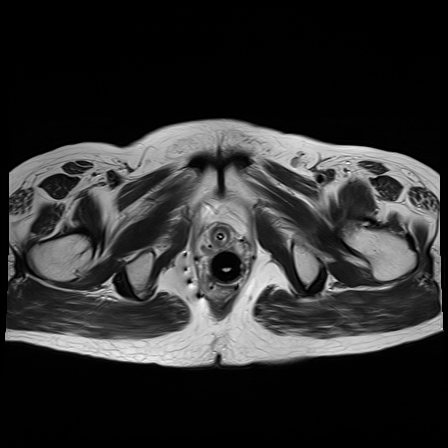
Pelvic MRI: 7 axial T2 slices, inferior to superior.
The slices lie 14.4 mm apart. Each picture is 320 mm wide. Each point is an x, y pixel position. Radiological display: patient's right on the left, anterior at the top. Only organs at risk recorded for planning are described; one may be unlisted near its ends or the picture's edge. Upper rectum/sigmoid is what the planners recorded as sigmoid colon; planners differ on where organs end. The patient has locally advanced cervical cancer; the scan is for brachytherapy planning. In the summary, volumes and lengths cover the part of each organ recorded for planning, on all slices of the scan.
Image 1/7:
The slice passes about 3.5 cm caudal to the center of the femoral heads. Points: urinary bladder (237, 215), rectum (221, 292).
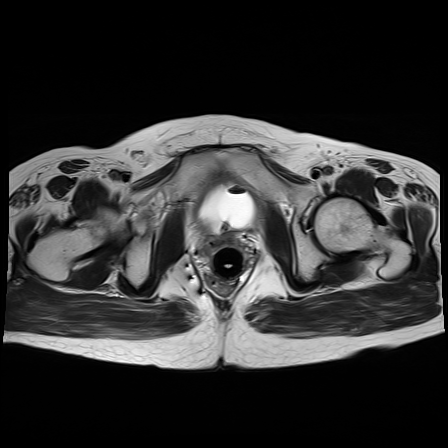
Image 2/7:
The slice passes about 2 cm caudal to the center of the femoral heads. Points: urinary bladder (227, 203), rectum (225, 288).
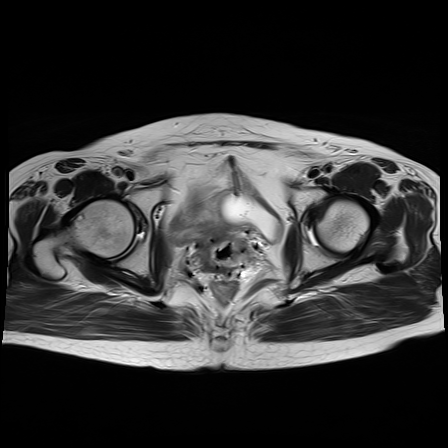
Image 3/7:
Level: about 0.5 cm caudal to the center of the femoral heads. Points: urinary bladder (227, 198), rectum (223, 290), left femoral head (344, 223).
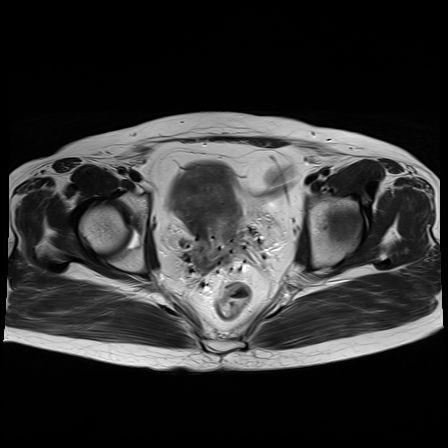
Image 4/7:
This image is taken about 0.5 cm cranial to the center of the femoral heads. Points: rectum (230, 301), right femoral head (103, 227).
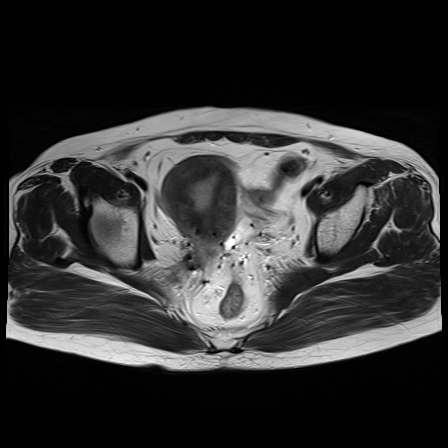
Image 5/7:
This image is taken about 2 cm above the center of the femoral heads. Points: rectum (229, 306).
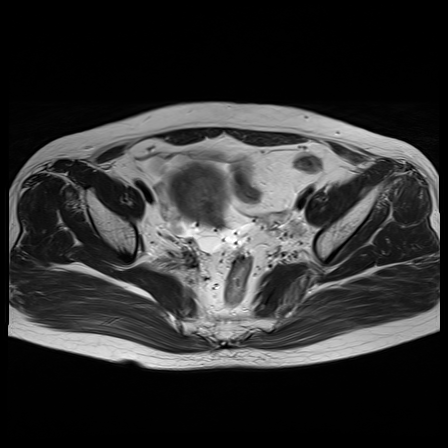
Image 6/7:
The slice passes about 3.5 cm cranial to the center of the femoral heads. Points: upper rectum/sigmoid (241, 267). The upper rectum/sigmoid lies to the patient's left of the midline.
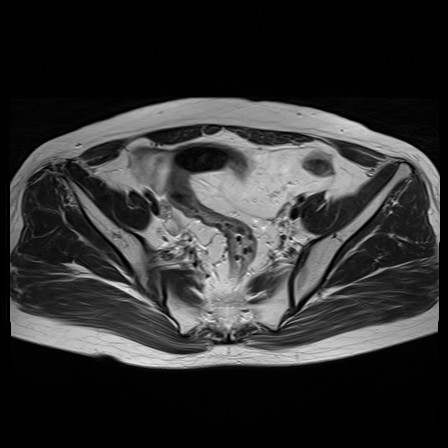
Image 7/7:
Level: about 5 cm above the center of the femoral heads. Points: upper rectum/sigmoid (241, 243). The upper rectum/sigmoid lies across the midline.
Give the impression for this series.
Urinary bladder, as recorded: about 62 mL, 5.0 cm tall. Rectum, recorded part: about 19 mL over 6.5 cm. The recorded part of the upper rectum/sigmoid is 2.9 cm tall, about 25 mL. The rectum is deepest on image 4 (27 mm front to back).